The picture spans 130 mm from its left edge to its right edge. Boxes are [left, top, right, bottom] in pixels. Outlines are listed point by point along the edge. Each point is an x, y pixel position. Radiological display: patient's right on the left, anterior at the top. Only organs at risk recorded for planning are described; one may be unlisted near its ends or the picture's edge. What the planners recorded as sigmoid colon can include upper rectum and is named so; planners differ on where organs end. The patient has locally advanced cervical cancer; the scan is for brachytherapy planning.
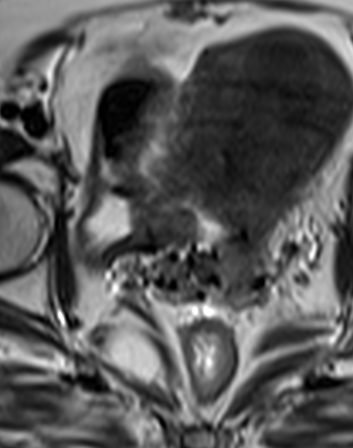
Pelvic MRI, axial T2-weighted image, cropped.
Organs at risk on this image: the bladder and the rectum. The rectum is 2.2 x 3.1 cm in width and depth here.
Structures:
- Bladder: outline 127,56 144,56 175,86 164,137 147,171 164,198 195,215 195,232 164,253 90,266 76,249 76,222 93,178 93,113
- Rectum: outline 202,317 222,317 236,338 236,368 215,399 202,399 195,392 188,375 188,358 178,341 178,331